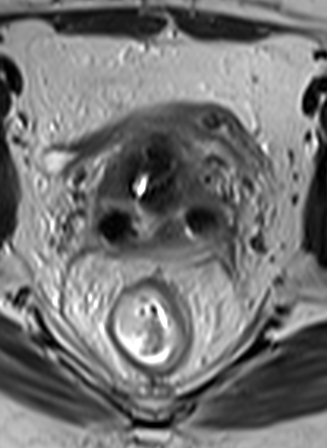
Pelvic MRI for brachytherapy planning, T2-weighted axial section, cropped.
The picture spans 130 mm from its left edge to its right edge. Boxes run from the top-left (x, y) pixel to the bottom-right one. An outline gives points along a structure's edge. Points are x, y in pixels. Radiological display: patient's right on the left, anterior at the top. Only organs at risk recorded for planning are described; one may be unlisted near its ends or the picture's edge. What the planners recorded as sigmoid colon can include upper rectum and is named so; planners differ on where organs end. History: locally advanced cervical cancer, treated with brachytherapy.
The rectum measures 31 x 38 mm (width x depth).
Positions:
- Bladder: outline 162,102 222,105 250,130 272,165 266,171 256,171 225,146 203,140 193,130 187,133 165,121 155,121 77,159 61,174 51,174 39,159 45,149 55,146 64,149 114,121
- Rectum: outline 149,278 165,278 187,303 187,347 165,370 133,363 111,338 118,297